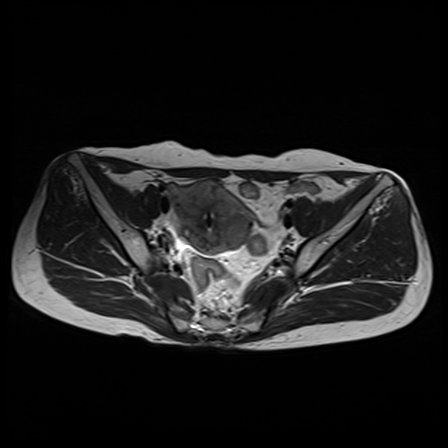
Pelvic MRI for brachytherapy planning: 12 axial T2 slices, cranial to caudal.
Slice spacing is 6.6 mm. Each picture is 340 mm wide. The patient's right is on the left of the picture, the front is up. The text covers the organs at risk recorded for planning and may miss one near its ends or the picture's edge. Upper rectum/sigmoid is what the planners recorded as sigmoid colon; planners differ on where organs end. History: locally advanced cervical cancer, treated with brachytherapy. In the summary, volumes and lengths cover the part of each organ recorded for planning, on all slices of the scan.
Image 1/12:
Level: about 5 cm cranial to the center of the femoral heads. Organs at risk on this slice: the upper rectum/sigmoid. The upper rectum/sigmoid is seen to the patient's right of the midline.
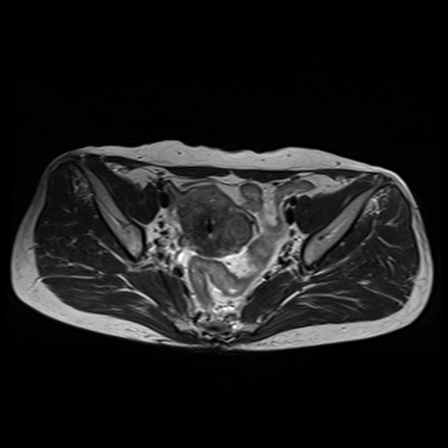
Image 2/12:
This image is taken about 4.5 cm cranial to the center of the femoral heads. Organs at risk on this image: the upper rectum/sigmoid. The upper rectum/sigmoid is seen across the midline.
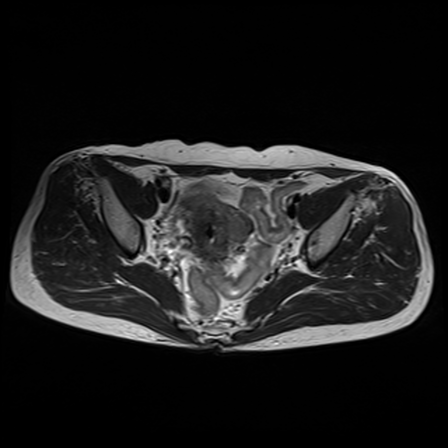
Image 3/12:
This image is taken about 3.5 cm cranial to the center of the femoral heads. Organs at risk on this slice: the urinary bladder and the upper rectum/sigmoid. This slice cuts the upper rectum/sigmoid in two places.
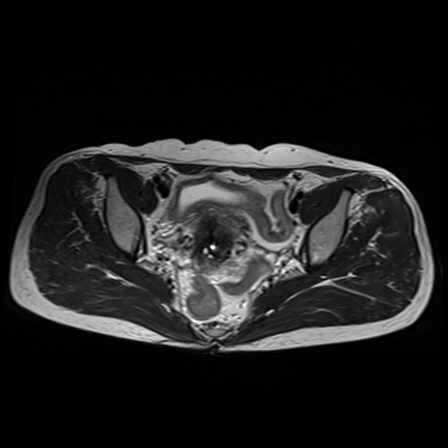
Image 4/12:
This image is taken about 3 cm above the center of the femoral heads. Organs at risk on this slice: the urinary bladder and the upper rectum/sigmoid. The urinary bladder is 6.9 x 3.5 cm in width and depth on this image. The upper rectum/sigmoid appears as two separate parts on this slice.
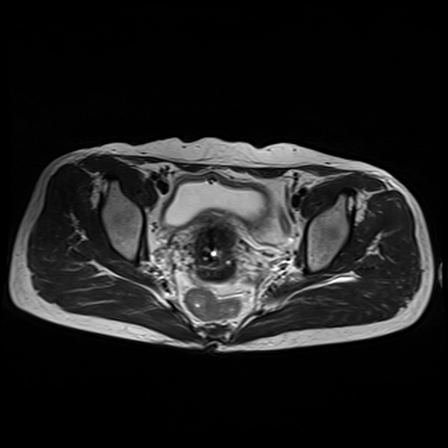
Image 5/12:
This image is taken about 2.5 cm cranial to the center of the femoral heads. This slice includes the urinary bladder and the rectum.
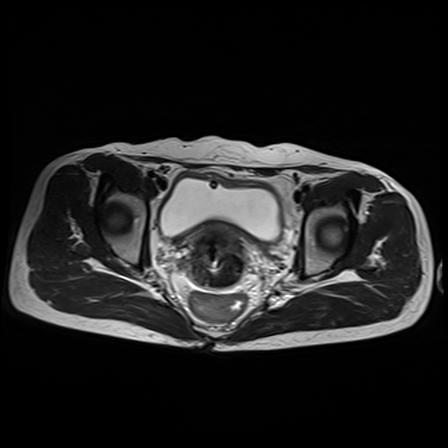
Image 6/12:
Level: about 1.5 cm cranial to the center of the femoral heads. Organs at risk on this slice: the urinary bladder, the rectum and both femoral heads. A gap of 42 mm separates the urinary bladder from the rectum on this image.
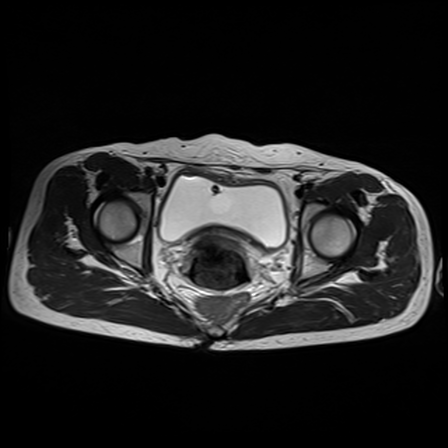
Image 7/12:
Level: about 1 cm above the center of the femoral heads. Organs at risk on this image: the urinary bladder, the rectum and both femoral heads. The urinary bladder is 9.8 x 6.2 cm in width and depth on this image.
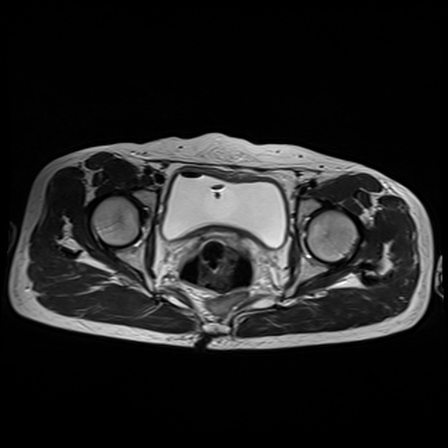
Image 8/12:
The slice passes near the widest part of the femoral heads. This slice includes the urinary bladder, the rectum and both femoral heads. The urinary bladder is 9.7 x 6.2 cm in width and depth on this image.
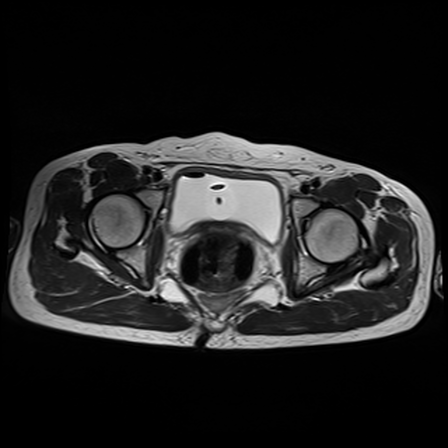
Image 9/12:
This image is taken near the center of the femoral heads. Organs at risk on this image: the urinary bladder, the rectum and both femoral heads. The rectum measures 3.4 x 1.9 cm (width x depth). The urinary bladder and the rectum lie 41 mm apart at their closest.
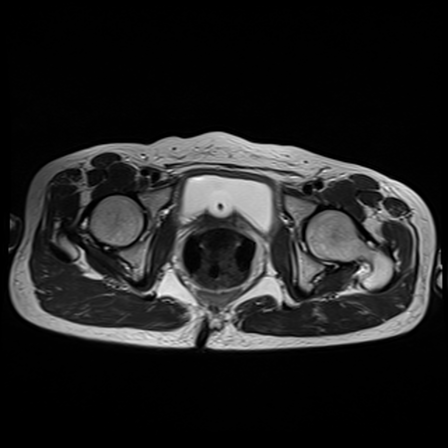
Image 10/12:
The slice passes about 1 cm caudal to the center of the femoral heads. Organs at risk on this image: the urinary bladder, the rectum and the right femoral head. The urinary bladder measures 7.3 x 5.0 cm (width x depth). The rectum measures 3.4 x 1.4 cm (width x depth).
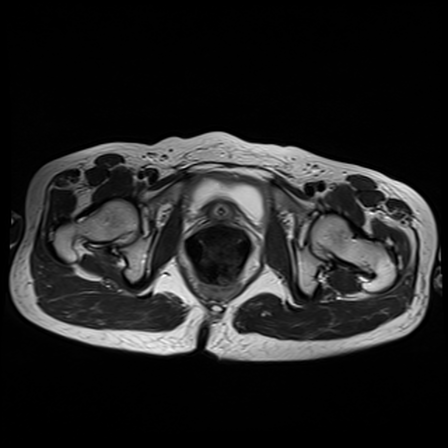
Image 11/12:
The slice passes about 1.5 cm below the center of the femoral heads. This slice includes the urinary bladder and the rectum. The rectum measures 3.1 x 1.3 cm (width x depth).
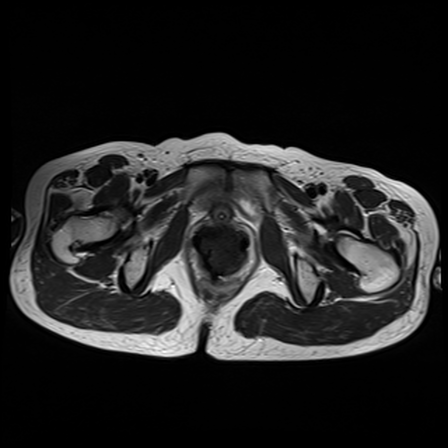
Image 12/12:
Level: about 2.5 cm below the center of the femoral heads. This slice includes the rectum.
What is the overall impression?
- The urinary bladder takes up about 162 mL and is 5.9 cm tall as recorded.
- The recorded part of the rectum is 5.3 cm tall, about 24 mL.
- Upper rectum/sigmoid, recorded part: about 24 mL over 2.6 cm in height.
- The rectum is deepest on image 6 (26 mm front to back).
- The femoral heads are widest near image 8.